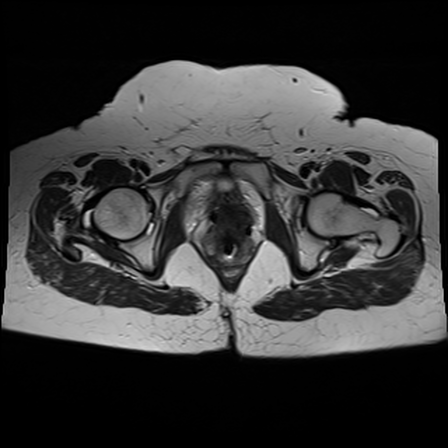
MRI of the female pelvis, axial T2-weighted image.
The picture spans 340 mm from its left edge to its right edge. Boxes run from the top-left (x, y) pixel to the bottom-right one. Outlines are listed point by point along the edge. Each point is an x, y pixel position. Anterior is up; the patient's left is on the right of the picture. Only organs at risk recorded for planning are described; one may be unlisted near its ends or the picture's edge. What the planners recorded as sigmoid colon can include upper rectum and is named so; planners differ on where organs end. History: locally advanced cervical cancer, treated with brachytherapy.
The slice passes about 1 cm below the center of the femoral heads. The bladder measures 1.7 x 1.6 cm (width x depth). The bladder and the rectum lie 56 mm apart at their closest.
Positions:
- Bladder: outline 217,172 227,172 233,178 234,185 228,191 219,192 213,188 213,178
- Rectum: outline 238,265 241,265 244,269 234,279 231,280 226,280 219,273 221,269 228,269
- Right femoral head: outline 115,188 128,188 139,193 149,205 149,220 133,237 114,237 94,217 98,202